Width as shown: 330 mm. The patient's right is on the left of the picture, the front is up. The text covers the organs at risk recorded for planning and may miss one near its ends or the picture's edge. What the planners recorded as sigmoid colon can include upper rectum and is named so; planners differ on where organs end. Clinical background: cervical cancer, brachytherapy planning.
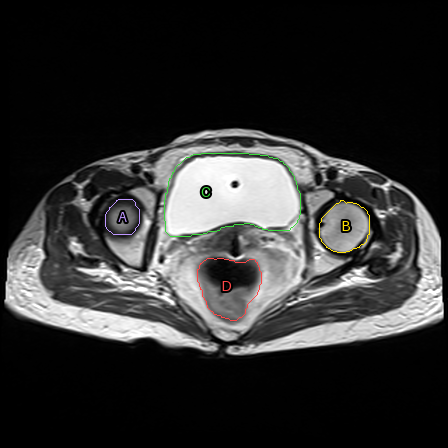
Pelvic MRI, T2-weighted axial section, with lettered outlines.
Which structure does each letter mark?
A: right femoral head
B: left femoral head
C: urinary bladder
D: rectum
The slice passes about 1 cm cranial to the center of the femoral heads. The rectum is 47 x 46 mm in width and depth here.